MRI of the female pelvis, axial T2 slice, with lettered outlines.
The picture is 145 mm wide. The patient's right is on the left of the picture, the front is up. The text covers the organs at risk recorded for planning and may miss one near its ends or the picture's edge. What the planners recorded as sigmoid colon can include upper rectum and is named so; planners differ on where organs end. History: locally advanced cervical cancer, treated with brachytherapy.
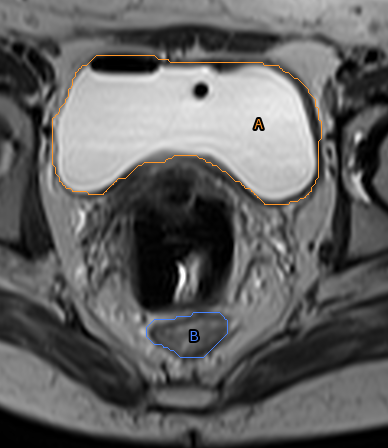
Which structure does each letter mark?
A: urinary bladder
B: rectum
The urinary bladder measures 101 x 56 mm (width x depth). The rectum measures 30 x 17 mm (width x depth).